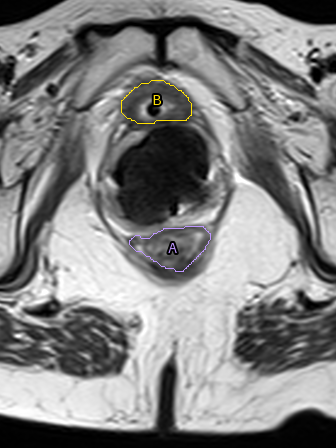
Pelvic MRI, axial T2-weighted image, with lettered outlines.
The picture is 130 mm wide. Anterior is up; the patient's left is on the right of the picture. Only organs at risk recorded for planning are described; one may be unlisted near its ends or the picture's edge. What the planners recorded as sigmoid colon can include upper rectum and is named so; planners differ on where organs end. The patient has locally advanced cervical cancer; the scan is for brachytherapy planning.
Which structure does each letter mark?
A: rectum
B: urinary bladder